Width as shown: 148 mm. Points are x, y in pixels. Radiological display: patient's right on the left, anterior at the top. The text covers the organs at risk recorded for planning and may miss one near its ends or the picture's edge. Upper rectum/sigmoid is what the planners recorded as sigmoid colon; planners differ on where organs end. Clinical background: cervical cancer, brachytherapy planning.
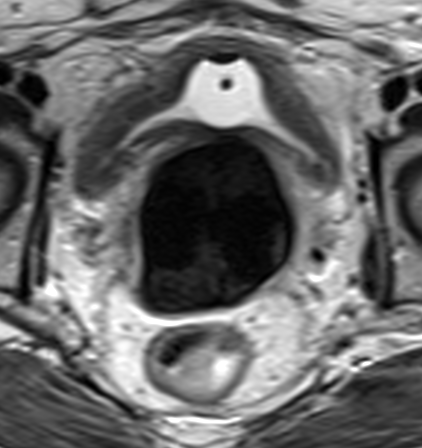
MRI of the female pelvis, axial T2-weighted image, magnified view.
The bladder and the rectum lie 51 mm apart at their closest.
[{"name": "bladder", "at": "(210, 83)"}, {"name": "rectum", "at": "(198, 359)"}]